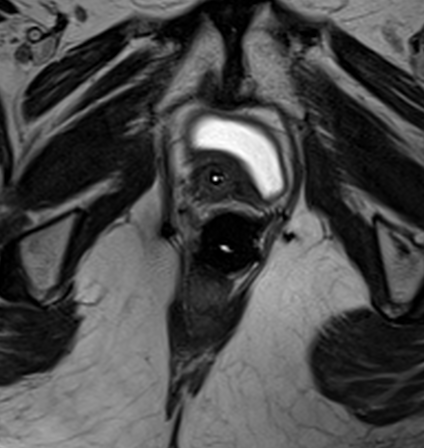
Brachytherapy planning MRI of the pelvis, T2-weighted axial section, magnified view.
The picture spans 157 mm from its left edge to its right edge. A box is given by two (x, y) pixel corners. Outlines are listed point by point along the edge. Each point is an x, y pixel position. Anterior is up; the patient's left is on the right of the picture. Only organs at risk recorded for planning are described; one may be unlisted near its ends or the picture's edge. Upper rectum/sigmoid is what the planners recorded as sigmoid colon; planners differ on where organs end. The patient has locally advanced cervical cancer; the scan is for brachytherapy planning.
The urinary bladder measures 37 x 31 mm (width x depth).
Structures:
- Urinary bladder: outline (195, 113) (239, 120) (268, 138) (277, 146) (281, 157) (281, 191) (266, 195) (255, 186) (252, 177) (239, 160) (197, 151) (186, 127) (188, 118)